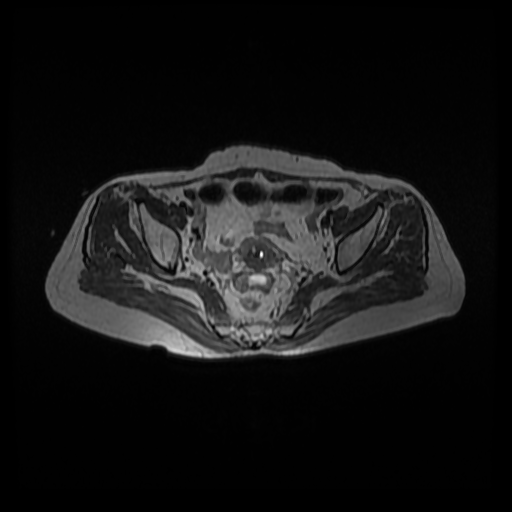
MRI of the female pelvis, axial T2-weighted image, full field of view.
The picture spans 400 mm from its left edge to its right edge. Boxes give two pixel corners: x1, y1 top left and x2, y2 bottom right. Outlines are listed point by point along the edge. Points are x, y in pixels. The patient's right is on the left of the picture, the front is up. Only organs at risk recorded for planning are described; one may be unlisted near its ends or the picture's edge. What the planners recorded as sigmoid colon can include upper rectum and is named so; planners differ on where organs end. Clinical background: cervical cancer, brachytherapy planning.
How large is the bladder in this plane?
The urinary bladder is 6 x 6 mm in width and depth on this image.
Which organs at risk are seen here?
This slice includes the urinary bladder and the upper rectum/sigmoid.
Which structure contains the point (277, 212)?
Urinary bladder.
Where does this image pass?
Level: about 3.5 cm above the center of the femoral heads.
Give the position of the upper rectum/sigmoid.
Box x1=234 y1=272 x2=274 y2=290.